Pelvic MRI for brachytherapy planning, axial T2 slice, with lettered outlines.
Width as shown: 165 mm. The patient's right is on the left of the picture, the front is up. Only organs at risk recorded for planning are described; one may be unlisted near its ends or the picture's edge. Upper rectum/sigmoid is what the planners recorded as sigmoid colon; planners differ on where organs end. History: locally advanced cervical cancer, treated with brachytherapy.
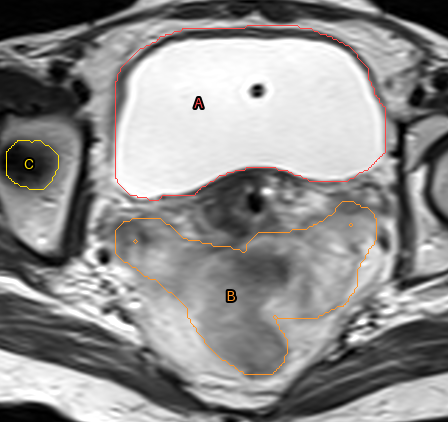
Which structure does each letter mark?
A: urinary bladder
B: upper rectum/sigmoid colon
C: right femoral head
The urinary bladder is 100 x 65 mm in width and depth on this image. The upper rectum/sigmoid colon is seen across the midline. The upper rectum/sigmoid colon lies 7 mm from the urinary bladder.